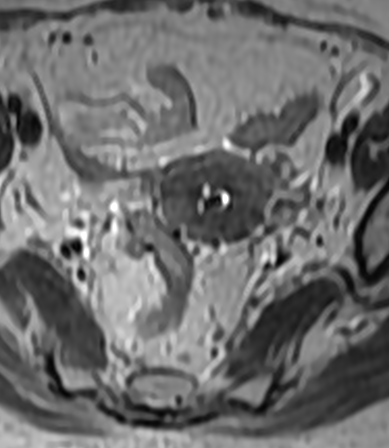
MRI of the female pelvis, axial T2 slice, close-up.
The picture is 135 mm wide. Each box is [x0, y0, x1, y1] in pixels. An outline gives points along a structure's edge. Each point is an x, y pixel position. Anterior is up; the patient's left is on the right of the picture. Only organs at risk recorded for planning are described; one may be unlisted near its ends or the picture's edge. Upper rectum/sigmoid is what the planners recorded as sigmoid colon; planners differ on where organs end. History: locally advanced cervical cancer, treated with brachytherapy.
Organs at risk on this slice: the upper rectum/sigmoid colon. The upper rectum/sigmoid colon is seen to the patient's right of the midline.
The upper rectum/sigmoid colon lies at outline 140,209 148,211 175,232 192,263 192,286 182,304 182,317 175,325 155,338 138,338 132,331 136,319 150,308 167,288 163,273 146,250 136,256 130,256 123,250 127,221.